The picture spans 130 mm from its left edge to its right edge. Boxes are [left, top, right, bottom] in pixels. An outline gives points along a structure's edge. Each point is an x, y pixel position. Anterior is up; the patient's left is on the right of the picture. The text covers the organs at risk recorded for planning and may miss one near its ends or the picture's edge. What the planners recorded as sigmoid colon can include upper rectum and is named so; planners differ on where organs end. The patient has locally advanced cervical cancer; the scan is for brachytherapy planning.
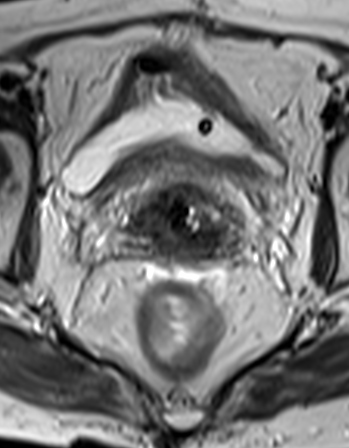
MRI of the female pelvis, axial T2 slice, magnified view.
The urinary bladder is 86 x 58 mm in width and depth on this image. The rectum measures 31 x 35 mm (width x depth). The urinary bladder and the rectum lie 41 mm apart at their closest.
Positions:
- Urinary bladder: box [59, 40, 288, 195]
- Rectum: box [140, 283, 223, 375]